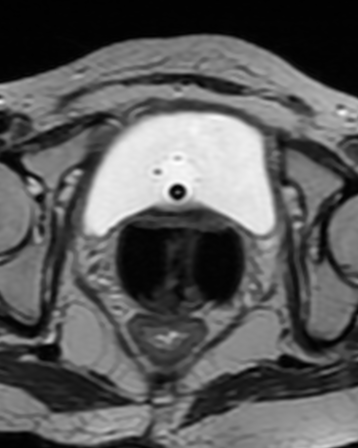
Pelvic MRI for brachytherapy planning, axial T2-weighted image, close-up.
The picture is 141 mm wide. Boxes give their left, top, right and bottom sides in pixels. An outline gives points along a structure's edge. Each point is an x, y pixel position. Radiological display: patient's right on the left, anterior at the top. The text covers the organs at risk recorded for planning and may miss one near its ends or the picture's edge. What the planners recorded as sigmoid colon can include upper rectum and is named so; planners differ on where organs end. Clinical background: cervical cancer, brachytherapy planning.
The urinary bladder is 78 x 54 mm in width and depth on this image. The rectum measures 31 x 21 mm (width x depth).
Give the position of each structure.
The urinary bladder occupies box left=78, top=104, right=276, bottom=239.
The rectum is seen at box left=126, top=312, right=203, bottom=364.